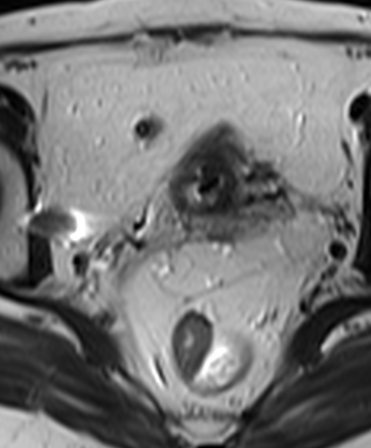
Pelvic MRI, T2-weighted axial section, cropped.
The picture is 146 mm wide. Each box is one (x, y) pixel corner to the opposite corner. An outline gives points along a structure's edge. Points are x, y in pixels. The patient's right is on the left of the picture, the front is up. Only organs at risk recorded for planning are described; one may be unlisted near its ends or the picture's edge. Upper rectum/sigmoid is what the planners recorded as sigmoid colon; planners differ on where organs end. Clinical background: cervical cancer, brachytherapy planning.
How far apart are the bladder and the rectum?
A gap of 68 mm separates the bladder from the rectum on this image.
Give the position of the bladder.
Outline 144,116 154,116 160,122 160,128 151,141 144,141 135,132 135,125.
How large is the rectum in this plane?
The rectum is 3.1 x 3.4 cm in width and depth here.
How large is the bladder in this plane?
The bladder measures 1.1 x 1.1 cm (width x depth).
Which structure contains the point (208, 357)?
Rectum.